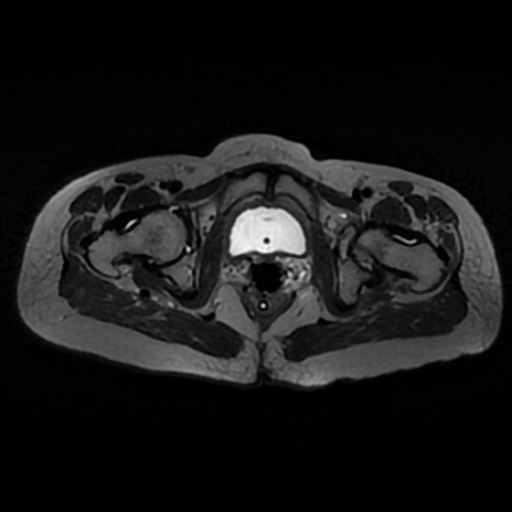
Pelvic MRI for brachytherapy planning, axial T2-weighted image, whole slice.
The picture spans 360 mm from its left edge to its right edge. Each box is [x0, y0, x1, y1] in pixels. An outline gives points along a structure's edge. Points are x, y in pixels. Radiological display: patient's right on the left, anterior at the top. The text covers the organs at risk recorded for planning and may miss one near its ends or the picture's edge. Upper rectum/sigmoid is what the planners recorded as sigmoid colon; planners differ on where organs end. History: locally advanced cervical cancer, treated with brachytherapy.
Level: about 1 cm below the center of the femoral heads. The bladder is 5.6 x 4.1 cm in width and depth on this image. The rectum is 3.2 x 1.8 cm in width and depth here.
The bladder is seen at box [228, 200, 306, 258].
The rectum lies at box [242, 291, 286, 315].